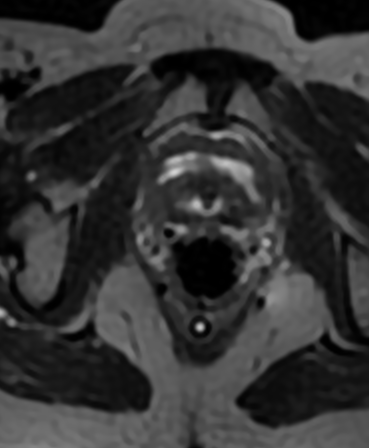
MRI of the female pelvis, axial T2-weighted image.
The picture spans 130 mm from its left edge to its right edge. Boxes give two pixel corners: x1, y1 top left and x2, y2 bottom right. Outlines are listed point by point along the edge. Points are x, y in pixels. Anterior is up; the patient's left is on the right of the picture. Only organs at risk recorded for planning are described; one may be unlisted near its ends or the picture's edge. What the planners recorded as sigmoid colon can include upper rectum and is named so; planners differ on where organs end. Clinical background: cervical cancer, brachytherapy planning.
The bladder is 42 x 22 mm in width and depth on this image. The rectum measures 27 x 13 mm (width x depth).
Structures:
- Bladder: box x1=150 y1=138 x2=269 y2=201
- Rectum: box x1=168 y1=298 x2=243 y2=335